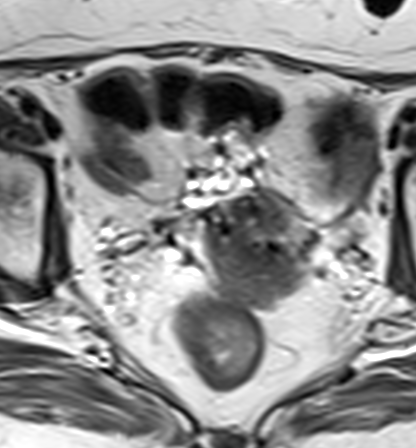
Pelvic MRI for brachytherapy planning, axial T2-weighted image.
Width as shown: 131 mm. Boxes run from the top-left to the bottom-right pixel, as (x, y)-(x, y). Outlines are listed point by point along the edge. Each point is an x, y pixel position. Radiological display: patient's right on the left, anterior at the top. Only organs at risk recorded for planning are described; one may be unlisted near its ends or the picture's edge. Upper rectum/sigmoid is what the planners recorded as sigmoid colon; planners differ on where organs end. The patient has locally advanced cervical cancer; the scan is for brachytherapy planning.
The rectum measures 28 x 30 mm (width x depth).
Rectum: outline (191, 299) (238, 305) (257, 324) (261, 365) (235, 390) (210, 387) (175, 330) (175, 311).